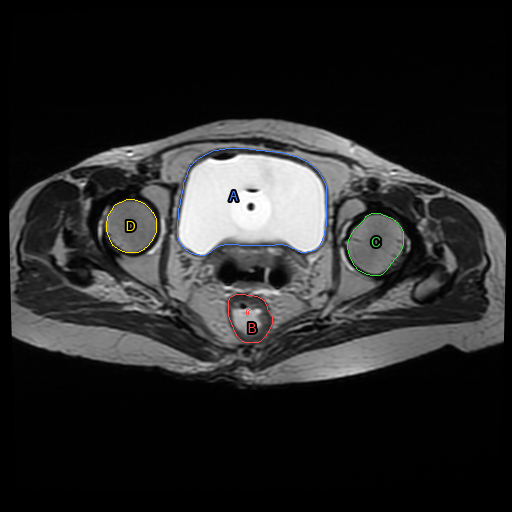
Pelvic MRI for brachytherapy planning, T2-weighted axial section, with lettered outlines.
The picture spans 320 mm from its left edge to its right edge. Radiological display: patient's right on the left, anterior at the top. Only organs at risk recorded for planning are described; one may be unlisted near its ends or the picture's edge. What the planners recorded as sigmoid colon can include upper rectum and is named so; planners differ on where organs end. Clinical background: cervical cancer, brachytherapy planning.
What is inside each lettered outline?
A: bladder
B: rectum
C: left femoral head
D: right femoral head
Level: near the widest part of the femoral heads. The bladder measures 94 x 68 mm (width x depth).